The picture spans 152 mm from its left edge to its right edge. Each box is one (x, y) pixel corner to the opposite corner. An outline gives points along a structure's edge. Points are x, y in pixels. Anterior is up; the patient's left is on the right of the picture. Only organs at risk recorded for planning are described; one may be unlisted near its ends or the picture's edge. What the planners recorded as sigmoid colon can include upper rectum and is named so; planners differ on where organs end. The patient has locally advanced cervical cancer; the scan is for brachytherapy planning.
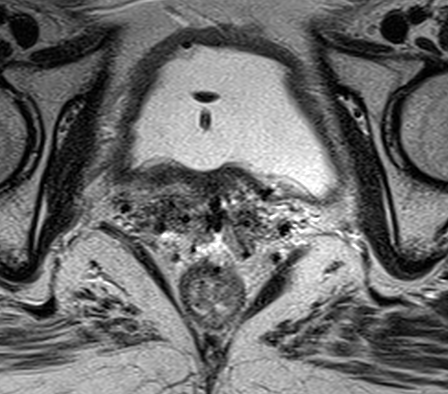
MRI of the female pelvis, axial T2-weighted image.
The urinary bladder measures 7.9 x 6.1 cm (width x depth). The rectum is 2.2 x 2.3 cm in width and depth here. The urinary bladder and the rectum lie 29 mm apart at their closest.
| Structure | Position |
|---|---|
| urinary bladder | box (109, 24) to (339, 201) |
| rectum | box (180, 261) to (244, 328) |